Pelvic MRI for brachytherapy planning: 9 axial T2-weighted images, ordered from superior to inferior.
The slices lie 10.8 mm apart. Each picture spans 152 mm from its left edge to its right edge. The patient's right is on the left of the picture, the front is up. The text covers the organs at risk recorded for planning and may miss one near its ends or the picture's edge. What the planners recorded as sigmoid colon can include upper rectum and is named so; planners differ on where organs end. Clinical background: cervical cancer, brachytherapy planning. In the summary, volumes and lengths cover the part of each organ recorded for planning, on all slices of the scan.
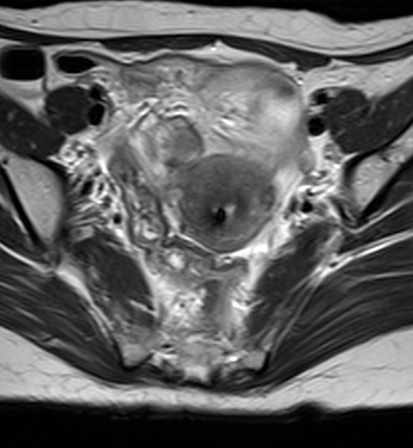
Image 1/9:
Organs at risk on this slice: the upper rectum/sigmoid. The upper rectum/sigmoid is seen across the midline.
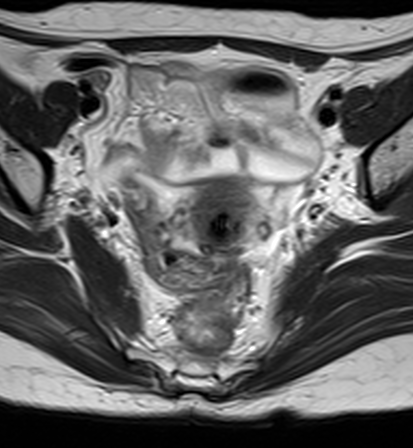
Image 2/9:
Organs at risk on this slice: the upper rectum/sigmoid. The upper rectum/sigmoid lies across the midline.
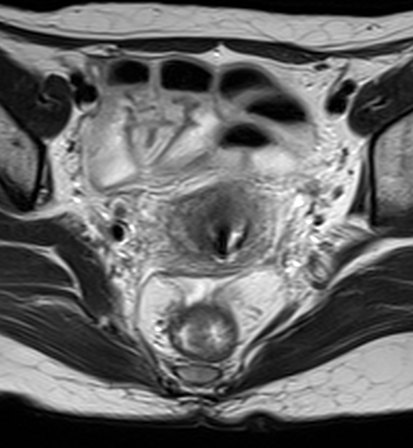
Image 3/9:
Organs at risk on this slice: the rectum. The rectum measures 26 x 20 mm (width x depth).
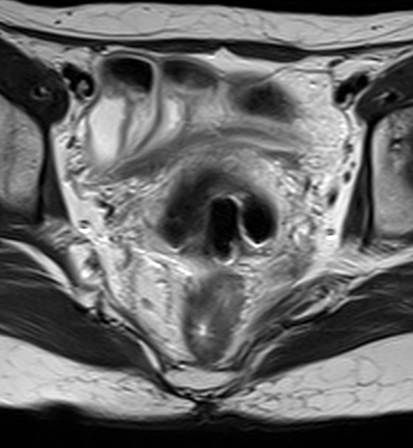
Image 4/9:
This slice includes the rectum. The rectum measures 21 x 33 mm (width x depth).
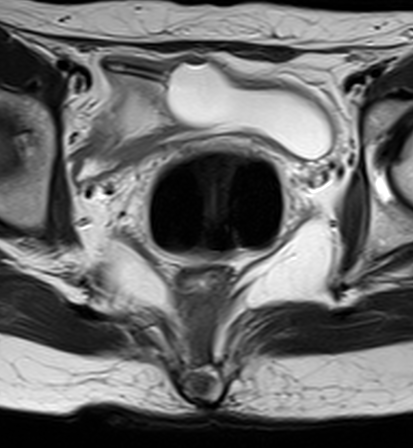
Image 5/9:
Organs at risk on this image: the bladder and the rectum. The rectum is 22 x 37 mm in width and depth here.
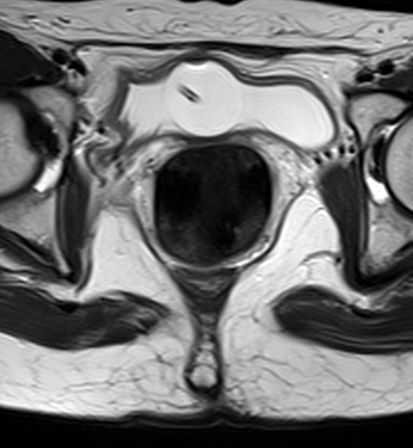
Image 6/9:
Organs at risk on this image: the bladder and the rectum. The bladder is 88 x 41 mm in width and depth on this image. The rectum is 25 x 16 mm in width and depth here.
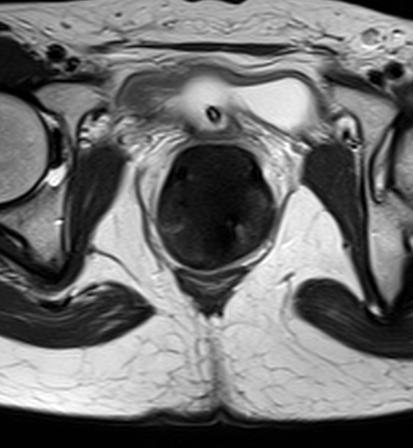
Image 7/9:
This slice includes the bladder and the rectum. The bladder measures 77 x 28 mm (width x depth). The rectum measures 26 x 13 mm (width x depth). A gap of 50 mm separates the bladder from the rectum on this image.
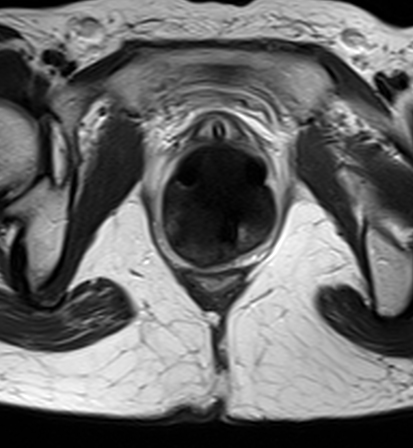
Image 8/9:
Organs at risk on this slice: the rectum. The rectum measures 21 x 8 mm (width x depth).
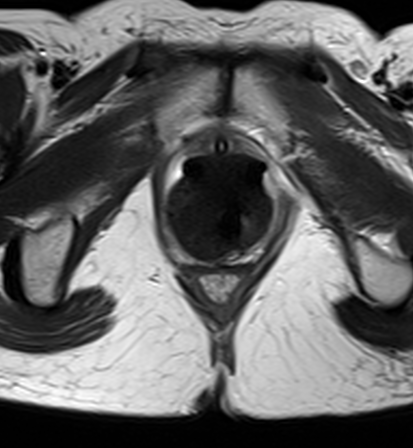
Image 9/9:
This slice includes the rectum.
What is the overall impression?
The bladder takes up about 59 mL and is 3.8 cm tall as recorded. The recorded part of the rectum is 7.0 cm tall, about 22 mL. The recorded part of the upper rectum/sigmoid is 2.2 cm tall, about 25 mL. The rectum is deepest on image 5 (37 mm front to back).